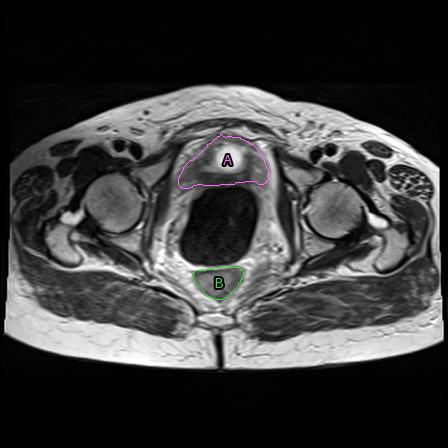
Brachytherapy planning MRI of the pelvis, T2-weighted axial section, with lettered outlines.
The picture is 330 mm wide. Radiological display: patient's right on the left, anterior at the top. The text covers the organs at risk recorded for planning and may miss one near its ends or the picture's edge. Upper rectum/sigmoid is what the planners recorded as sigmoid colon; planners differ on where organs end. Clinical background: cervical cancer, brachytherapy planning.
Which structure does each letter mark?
A: bladder
B: rectum
Level: near the center of the femoral heads.